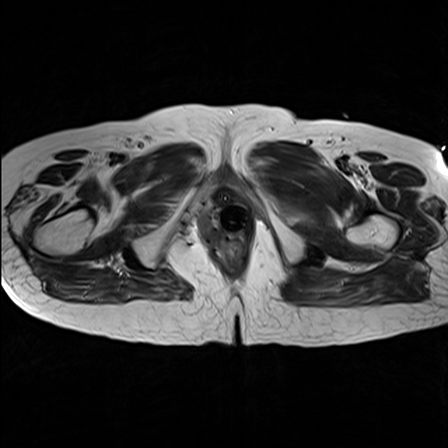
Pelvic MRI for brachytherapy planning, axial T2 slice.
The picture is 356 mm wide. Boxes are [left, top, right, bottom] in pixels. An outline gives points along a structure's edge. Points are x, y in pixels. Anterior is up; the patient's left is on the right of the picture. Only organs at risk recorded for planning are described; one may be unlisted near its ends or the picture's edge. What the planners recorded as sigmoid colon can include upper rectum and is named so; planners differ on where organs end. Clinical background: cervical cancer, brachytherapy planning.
The slice passes about 5.5 cm caudal to the center of the femoral heads. Organs at risk on this image: the rectum. The rectum is 20 x 20 mm in width and depth here.
The rectum lies at outline 221,238 227,242 228,241 240,241 242,244 242,252 235,262 230,262 219,245 219,241.